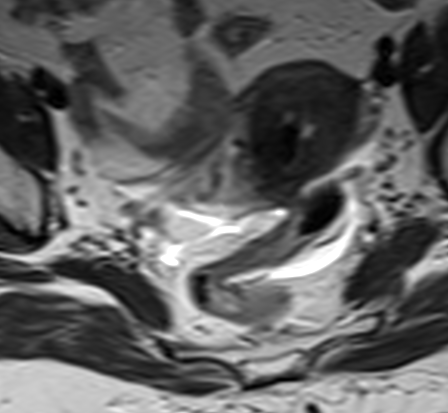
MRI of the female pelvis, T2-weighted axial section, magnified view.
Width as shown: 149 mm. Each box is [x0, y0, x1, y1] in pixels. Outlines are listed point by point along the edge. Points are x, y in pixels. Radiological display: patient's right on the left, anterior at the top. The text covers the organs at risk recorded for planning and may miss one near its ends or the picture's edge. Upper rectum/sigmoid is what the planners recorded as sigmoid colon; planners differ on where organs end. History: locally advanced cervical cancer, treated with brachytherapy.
Organs at risk on this image: the upper rectum/sigmoid. The upper rectum/sigmoid lies across the midline.
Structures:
- Upper rectum/sigmoid: outline 324,184 339,187 342,209 336,218 327,221 311,237 293,262 287,265 262,265 259,262 221,283 225,287 277,287 287,296 277,311 271,315 228,315 197,302 190,290 193,274 243,243 268,234